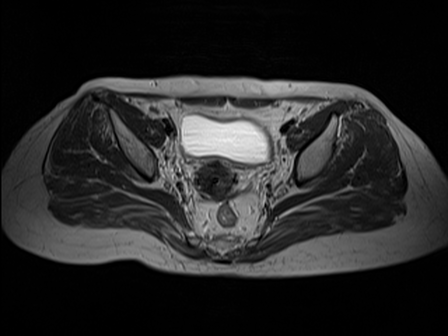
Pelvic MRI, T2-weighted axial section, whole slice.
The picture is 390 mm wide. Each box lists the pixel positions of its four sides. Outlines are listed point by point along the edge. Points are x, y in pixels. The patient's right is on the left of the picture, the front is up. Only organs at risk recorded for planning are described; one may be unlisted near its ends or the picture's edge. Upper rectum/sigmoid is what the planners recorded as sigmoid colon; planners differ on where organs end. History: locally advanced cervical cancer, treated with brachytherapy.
Level: about 4 cm cranial to the center of the femoral heads. The bladder measures 83 x 48 mm (width x depth). The rectum measures 16 x 22 mm (width x depth).
Positions:
- Bladder: outline (186, 112) (214, 118) (252, 119) (272, 137) (272, 160) (266, 164) (245, 165) (217, 156) (195, 157) (186, 154) (179, 144) (181, 121)
- Rectum: outline (223, 203) (228, 206) (235, 217) (235, 221) (230, 227) (224, 227) (219, 223) (219, 209)